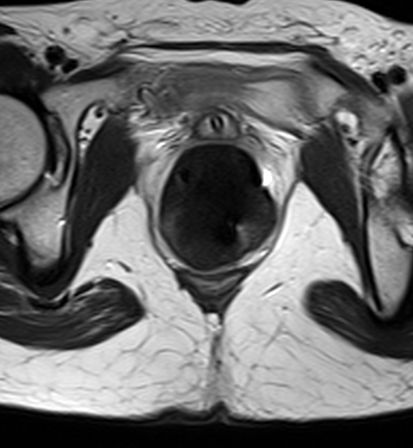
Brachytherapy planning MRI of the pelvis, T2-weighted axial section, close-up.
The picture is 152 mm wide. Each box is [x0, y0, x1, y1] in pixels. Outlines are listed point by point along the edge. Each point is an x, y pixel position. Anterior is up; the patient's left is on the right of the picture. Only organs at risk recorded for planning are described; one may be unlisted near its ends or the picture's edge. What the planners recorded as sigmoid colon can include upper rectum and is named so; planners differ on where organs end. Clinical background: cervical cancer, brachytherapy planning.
This slice includes the bladder and the rectum. The rectum is 25 x 10 mm in width and depth here.
The bladder is seen at box [173, 63, 317, 129].
The rectum lies at box [179, 268, 245, 295].